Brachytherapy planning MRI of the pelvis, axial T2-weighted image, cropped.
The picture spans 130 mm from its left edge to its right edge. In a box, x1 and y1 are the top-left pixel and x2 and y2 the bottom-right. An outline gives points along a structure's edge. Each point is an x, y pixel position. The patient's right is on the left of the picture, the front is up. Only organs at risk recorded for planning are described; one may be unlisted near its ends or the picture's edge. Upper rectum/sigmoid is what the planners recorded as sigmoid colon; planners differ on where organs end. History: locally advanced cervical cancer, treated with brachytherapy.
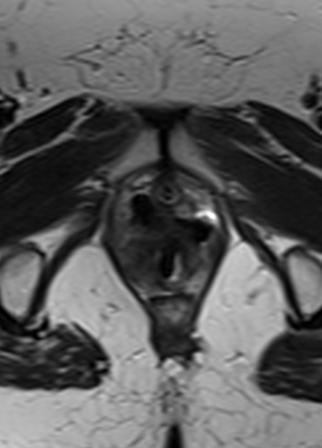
The rectum measures 17 x 13 mm (width x depth).
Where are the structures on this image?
The rectum occupies outline 159,298 164,301 188,298 193,304 193,309 188,319 180,327 169,327 154,309 154,304.